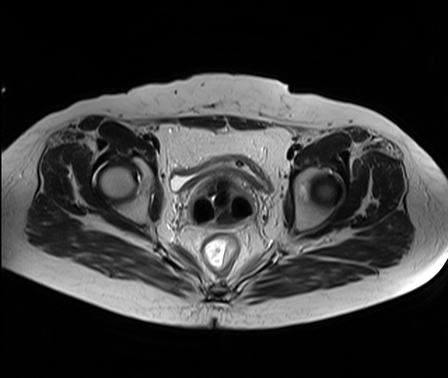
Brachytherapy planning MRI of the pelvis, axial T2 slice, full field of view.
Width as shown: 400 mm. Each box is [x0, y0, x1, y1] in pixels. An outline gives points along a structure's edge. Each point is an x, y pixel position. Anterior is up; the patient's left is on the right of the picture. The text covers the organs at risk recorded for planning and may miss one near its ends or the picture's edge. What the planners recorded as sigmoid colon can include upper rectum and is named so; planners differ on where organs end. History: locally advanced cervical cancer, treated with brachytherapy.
This image is taken about 2 cm above the center of the femoral heads. Organs at risk on this slice: the bladder, the rectum and both femoral heads. The bladder measures 92 x 35 mm (width x depth).
The bladder lies at outline 224,154 245,156 252,160 270,181 272,189 269,192 263,192 237,171 221,171 202,177 178,192 172,192 170,189 170,174 174,168 199,167 210,158.
Rectum: outline 217,233 233,234 238,242 238,254 224,275 216,275 205,261 202,252 203,244.
Right femoral head: outline 109,165 126,165 130,170 135,188 122,199 109,198 100,188 100,177.
The left femoral head lies at outline 321,179 328,181 335,189 335,193 328,199 321,199 312,192 312,184 315,181 319,181.